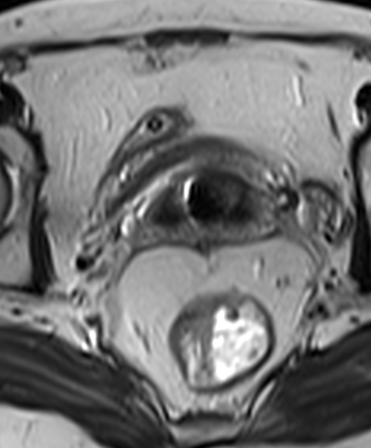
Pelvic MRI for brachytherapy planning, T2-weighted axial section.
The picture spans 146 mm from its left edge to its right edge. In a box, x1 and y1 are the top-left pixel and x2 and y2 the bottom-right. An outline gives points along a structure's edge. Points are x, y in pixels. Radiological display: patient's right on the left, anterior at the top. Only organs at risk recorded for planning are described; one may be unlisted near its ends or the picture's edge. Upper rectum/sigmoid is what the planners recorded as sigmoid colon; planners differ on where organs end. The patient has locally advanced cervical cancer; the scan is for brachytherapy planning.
This slice includes the urinary bladder and the rectum. The rectum measures 41 x 39 mm (width x depth). A gap of 46 mm separates the urinary bladder from the rectum on this image. The urinary bladder appears as two separate parts on this slice.
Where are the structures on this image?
The urinary bladder (part 1) occupies outline 202,135 240,138 249,147 249,151 243,157 230,157 227,154 205,154 202,157 186,157 182,160 167,163 141,186 138,186 116,211 106,205 106,198 112,189 132,170 135,170 160,147 176,144 189,138 198,138.
The urinary bladder (part 2) is seen at outline 160,106 176,106 182,112 182,119 163,138 138,151 116,173 109,167 116,147 147,112.
The rectum lies at outline 198,294 214,294 221,300 249,297 265,310 272,322 272,351 246,383 195,389 170,351 173,338 170,326.